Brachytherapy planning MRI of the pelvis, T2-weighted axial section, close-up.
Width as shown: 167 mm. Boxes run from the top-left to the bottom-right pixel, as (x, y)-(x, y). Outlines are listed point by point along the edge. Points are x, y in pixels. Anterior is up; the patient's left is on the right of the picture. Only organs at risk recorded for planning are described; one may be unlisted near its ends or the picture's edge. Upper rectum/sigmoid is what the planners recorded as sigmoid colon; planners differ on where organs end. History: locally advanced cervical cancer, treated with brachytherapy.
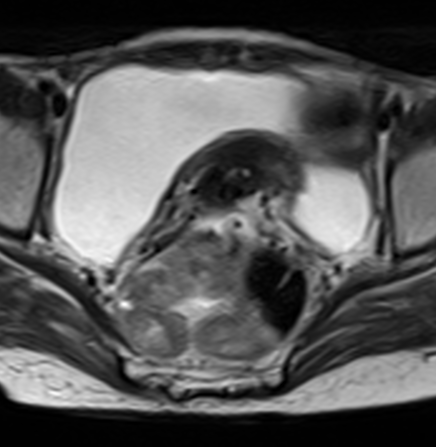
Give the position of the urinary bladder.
Outline (109, 56) (263, 64) (303, 79) (314, 132) (354, 162) (369, 182) (369, 243) (351, 256) (331, 256) (296, 238) (291, 198) (303, 172) (301, 157) (278, 134) (256, 129) (215, 140) (124, 251) (122, 263) (99, 266) (66, 251) (49, 225) (49, 187) (71, 97) (81, 76).
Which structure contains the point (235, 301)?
Rectum.
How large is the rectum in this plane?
The rectum is 72 x 49 mm in width and depth here.
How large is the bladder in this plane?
The urinary bladder measures 125 x 81 mm (width x depth).
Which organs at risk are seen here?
Organs at risk on this slice: the urinary bladder and the rectum.